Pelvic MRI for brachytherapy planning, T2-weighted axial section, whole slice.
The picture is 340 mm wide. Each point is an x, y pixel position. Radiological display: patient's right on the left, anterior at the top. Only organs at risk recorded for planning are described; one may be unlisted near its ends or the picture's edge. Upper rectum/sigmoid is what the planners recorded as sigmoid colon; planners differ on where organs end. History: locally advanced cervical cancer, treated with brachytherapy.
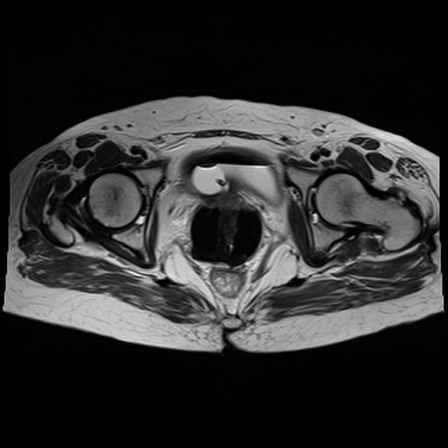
Level: about 1 cm caudal to the center of the femoral heads. Organs at risk on this image: the urinary bladder, the rectum and the right femoral head. The urinary bladder measures 79 x 46 mm (width x depth). The rectum is 27 x 21 mm in width and depth here. A gap of 56 mm separates the urinary bladder from the rectum on this image.
On this image:
- Urinary bladder: (212, 171)
- Rectum: (228, 282)
- Right femoral head: (115, 199)